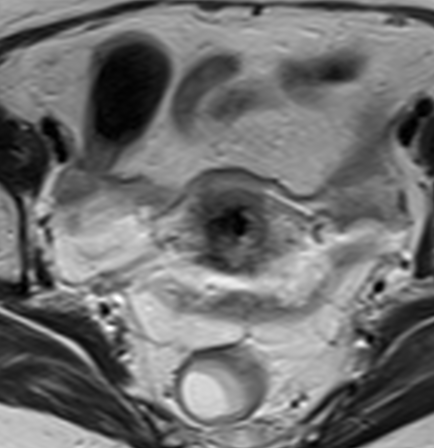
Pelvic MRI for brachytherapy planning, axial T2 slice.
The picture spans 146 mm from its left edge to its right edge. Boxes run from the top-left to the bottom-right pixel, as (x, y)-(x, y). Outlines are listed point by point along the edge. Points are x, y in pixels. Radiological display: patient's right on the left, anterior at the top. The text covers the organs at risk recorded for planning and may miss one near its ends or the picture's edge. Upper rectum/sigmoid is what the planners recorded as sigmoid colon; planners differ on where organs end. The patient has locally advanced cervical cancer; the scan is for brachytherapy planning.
The rectum is 31 x 27 mm in width and depth here.
[{"name": "rectum", "at": "box (175, 341)-(266, 420)"}]